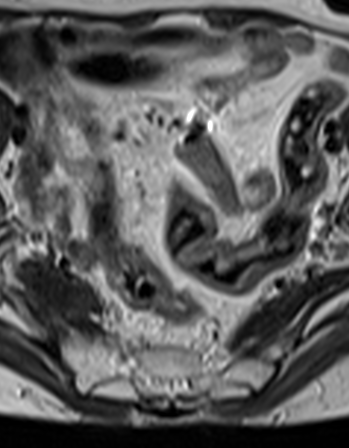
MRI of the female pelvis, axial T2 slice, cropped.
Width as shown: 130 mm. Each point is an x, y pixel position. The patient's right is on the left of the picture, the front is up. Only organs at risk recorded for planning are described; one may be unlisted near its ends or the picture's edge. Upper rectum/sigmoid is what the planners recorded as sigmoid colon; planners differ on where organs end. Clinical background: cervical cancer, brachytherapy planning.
Organs at risk on this image: the upper rectum/sigmoid. The upper rectum/sigmoid lies to the patient's right of the midline.
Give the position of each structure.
Upper rectum/sigmoid: (124, 265).